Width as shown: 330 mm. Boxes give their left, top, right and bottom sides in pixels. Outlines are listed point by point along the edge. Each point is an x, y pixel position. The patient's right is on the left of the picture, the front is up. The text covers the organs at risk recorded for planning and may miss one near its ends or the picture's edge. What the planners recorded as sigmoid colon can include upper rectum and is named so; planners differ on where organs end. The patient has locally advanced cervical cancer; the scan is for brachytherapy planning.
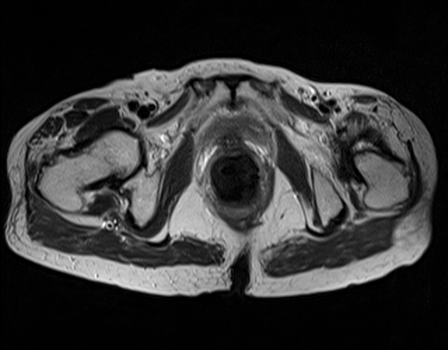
Pelvic MRI for brachytherapy planning, axial T2 slice.
This image is taken about 2 cm caudal to the center of the femoral heads. Organs at risk on this image: the rectum. The rectum measures 27 x 11 mm (width x depth).
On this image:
- Rectum: box left=216, top=204, right=251, bottom=219